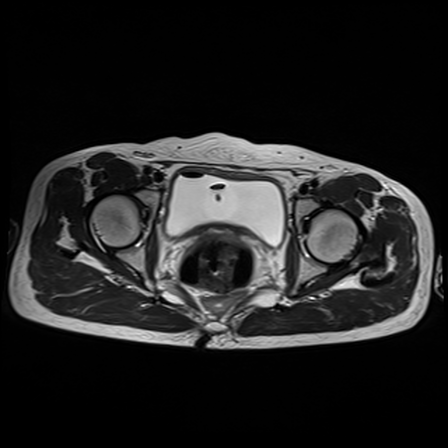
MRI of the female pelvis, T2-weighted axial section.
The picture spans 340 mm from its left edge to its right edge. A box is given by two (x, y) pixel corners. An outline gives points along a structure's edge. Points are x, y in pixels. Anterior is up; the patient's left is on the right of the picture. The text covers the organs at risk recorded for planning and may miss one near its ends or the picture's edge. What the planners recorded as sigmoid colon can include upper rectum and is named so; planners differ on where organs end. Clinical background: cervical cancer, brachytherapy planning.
The slice passes near the widest part of the femoral heads. The bladder is 9.6 x 6.2 cm in width and depth on this image. The rectum is 3.6 x 2.1 cm in width and depth here. The bladder and the rectum lie 37 mm apart at their closest.
On this image:
- Bladder: outline (182, 167) (209, 167) (270, 177) (280, 185) (286, 203) (287, 219) (282, 241) (276, 247) (269, 247) (247, 228) (227, 223) (205, 224) (182, 237) (170, 237) (163, 228) (168, 188) (172, 174)
- Rectum: outline (242, 289) (247, 291) (247, 294) (242, 298) (234, 301) (221, 315) (214, 314) (200, 301) (203, 297) (209, 297) (210, 296) (227, 296) (240, 291)
- Right femoral head: outline (112, 195) (126, 196) (136, 207) (137, 213) (137, 233) (135, 238) (125, 247) (105, 245) (91, 227) (94, 206) (104, 198)
- Left femoral head: outline (326, 210) (340, 210) (346, 213) (357, 228) (354, 245) (345, 258) (338, 261) (318, 259) (307, 249) (307, 237) (311, 221) (317, 214)